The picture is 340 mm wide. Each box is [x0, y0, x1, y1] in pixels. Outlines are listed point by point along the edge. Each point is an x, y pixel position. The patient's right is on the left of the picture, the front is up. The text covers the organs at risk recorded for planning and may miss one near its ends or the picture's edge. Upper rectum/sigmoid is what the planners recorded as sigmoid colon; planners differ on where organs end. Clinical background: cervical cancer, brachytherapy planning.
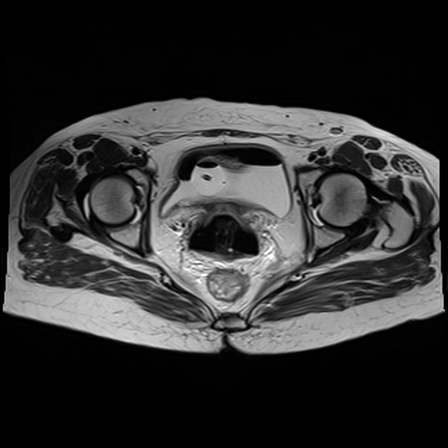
Brachytherapy planning MRI of the pelvis, T2-weighted axial section, full field of view.
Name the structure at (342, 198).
Left femoral head.
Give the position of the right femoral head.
Box [90, 178, 132, 222].
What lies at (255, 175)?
Bladder.
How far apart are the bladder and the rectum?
A gap of 50 mm separates the bladder from the rectum on this image.
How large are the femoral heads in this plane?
On this section the femoral heads are 37 mm (right) and 43 mm (left) across.
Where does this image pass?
Level: near the center of the femoral heads.